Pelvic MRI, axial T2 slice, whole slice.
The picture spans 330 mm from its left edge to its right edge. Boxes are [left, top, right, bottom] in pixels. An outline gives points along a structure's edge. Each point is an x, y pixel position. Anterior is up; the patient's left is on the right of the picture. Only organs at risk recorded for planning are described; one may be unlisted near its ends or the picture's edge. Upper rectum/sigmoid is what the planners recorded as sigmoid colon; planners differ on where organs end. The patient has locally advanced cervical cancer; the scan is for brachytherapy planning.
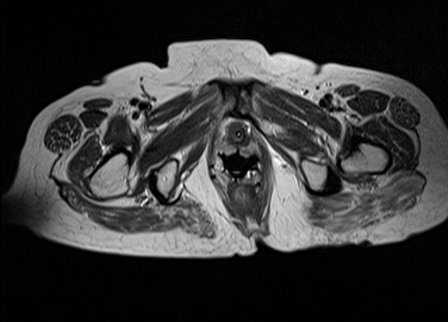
This image is taken about 4 cm below the center of the femoral heads. This slice includes the rectum. The rectum is 18 x 18 mm in width and depth here.
The rectum is seen at outline 234,182 245,184 252,188 252,200 249,203 247,205 240,205 231,195 230,186.